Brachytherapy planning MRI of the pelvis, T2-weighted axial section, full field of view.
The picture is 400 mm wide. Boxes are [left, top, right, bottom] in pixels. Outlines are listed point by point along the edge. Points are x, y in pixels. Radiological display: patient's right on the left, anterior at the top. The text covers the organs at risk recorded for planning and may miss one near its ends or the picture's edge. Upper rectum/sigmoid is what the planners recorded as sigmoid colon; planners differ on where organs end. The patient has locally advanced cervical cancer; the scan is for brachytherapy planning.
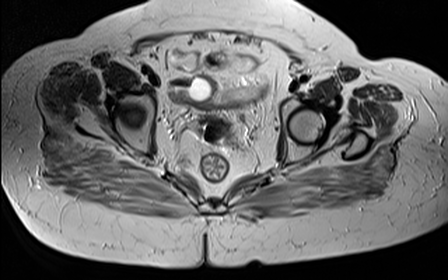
Level: about 1 cm above the center of the femoral heads. The rectum measures 24 x 26 mm (width x depth). The bladder appears as two separate parts on this slice.
[{"name": "bladder (part 1)", "at": "outline 198,74 209,77 214,81 216,88 210,100 200,104 174,102 170,100 168,84 171,80 174,79 189,80"}, {"name": "bladder (part 2)", "at": "outline 213,52 219,52 226,56 227,62 223,67 220,69 212,69 206,66 205,59 206,56"}, {"name": "rectum", "at": "outline 207,154 219,154 227,164 223,177 216,182 207,181 202,174 202,160"}, {"name": "right femoral head", "at": "outline 129,108 135,108 140,114 140,119 136,123 130,123 125,118 125,112"}, {"name": "left femoral head", "at": "outline 301,111 312,111 319,118 319,128 308,142 300,140 291,130 291,121"}]